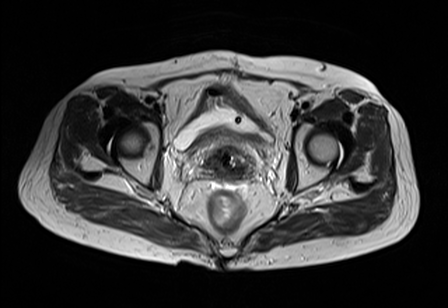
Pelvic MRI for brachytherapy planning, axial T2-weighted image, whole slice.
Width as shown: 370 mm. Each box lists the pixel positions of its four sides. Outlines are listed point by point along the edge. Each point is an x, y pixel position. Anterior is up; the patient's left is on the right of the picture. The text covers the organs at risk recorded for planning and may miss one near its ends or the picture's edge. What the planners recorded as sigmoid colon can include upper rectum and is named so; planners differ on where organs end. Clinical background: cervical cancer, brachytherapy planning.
The slice passes about 1.5 cm above the center of the femoral heads. The bladder is 86 x 58 mm in width and depth on this image. A gap of 41 mm separates the bladder from the rectum on this image.
Bladder: box left=172, top=81, right=275, bottom=150.
The rectum occupies box left=209, top=190, right=245, bottom=231.
The right femoral head occupies box left=120, top=130, right=143, bottom=153.
The left femoral head occupies box left=307, top=134, right=338, bottom=160.